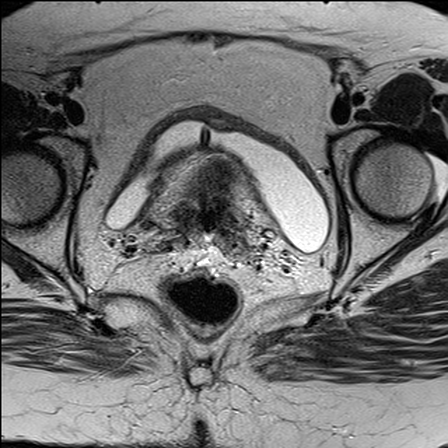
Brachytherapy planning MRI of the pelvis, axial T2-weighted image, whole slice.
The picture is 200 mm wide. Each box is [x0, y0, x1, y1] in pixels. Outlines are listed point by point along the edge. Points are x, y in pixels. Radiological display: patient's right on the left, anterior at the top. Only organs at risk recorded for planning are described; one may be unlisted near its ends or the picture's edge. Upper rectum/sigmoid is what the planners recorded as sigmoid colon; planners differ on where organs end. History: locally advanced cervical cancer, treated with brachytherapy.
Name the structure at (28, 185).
Right femoral head.
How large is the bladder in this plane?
The bladder is 102 x 67 mm in width and depth on this image.
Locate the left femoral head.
Box [357, 147, 430, 212].
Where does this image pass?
The slice passes about 0.5 cm cranial to the center of the femoral heads.
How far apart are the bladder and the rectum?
The bladder and the rectum lie 28 mm apart at their closest.
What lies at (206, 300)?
Rectum.